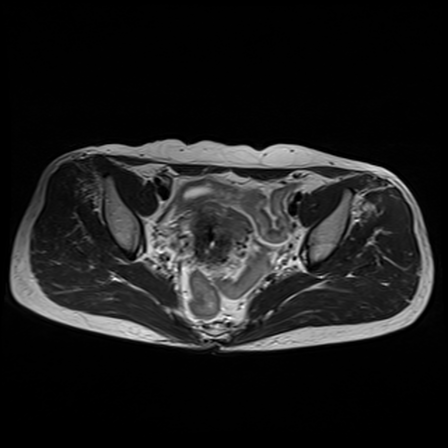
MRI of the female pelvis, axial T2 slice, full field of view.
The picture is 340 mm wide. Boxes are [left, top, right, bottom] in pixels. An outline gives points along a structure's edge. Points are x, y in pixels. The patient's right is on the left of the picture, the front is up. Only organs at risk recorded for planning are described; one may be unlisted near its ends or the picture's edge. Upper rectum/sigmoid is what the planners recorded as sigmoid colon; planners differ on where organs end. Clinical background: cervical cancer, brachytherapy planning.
Level: about 3.5 cm cranial to the center of the femoral heads. The urinary bladder measures 4.7 x 1.9 cm (width x depth). The upper rectum/sigmoid colon appears as two separate parts on this slice.
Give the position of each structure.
The urinary bladder lies at outline 195,181 213,181 230,185 238,191 240,198 234,199 209,196 184,205 179,199 181,191 185,185.
The upper rectum/sigmoid colon (part 1) occupies outline 193,272 199,272 217,293 219,305 209,315 196,314 191,308 191,303 195,300 191,284.
The upper rectum/sigmoid colon (part 2) is seen at outline 261,248 263,248 269,256 269,268 256,279 248,290 238,297 230,297 217,287 216,284 217,277 227,277 233,280 238,280 242,270 248,265 248,259 258,254.